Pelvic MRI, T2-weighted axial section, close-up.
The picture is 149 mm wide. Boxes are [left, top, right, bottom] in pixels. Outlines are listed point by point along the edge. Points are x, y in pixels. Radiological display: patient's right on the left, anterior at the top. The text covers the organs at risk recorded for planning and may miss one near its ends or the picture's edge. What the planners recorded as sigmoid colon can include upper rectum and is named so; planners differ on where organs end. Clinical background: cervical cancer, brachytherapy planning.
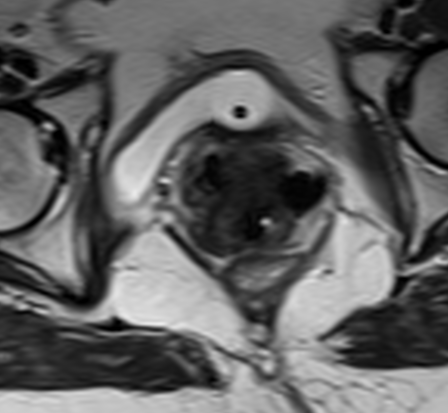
The urinary bladder is 74 x 51 mm in width and depth on this image. The rectum is 24 x 12 mm in width and depth here.
Urinary bladder: outline 218,57 256,57 274,66 321,113 321,131 287,131 271,122 231,128 203,116 172,147 138,203 113,203 103,187 103,159 128,119 169,76.
The rectum lies at outline 265,256 287,256 293,259 296,265 293,277 265,290 243,290 231,283 228,274 237,262 243,259 262,259.